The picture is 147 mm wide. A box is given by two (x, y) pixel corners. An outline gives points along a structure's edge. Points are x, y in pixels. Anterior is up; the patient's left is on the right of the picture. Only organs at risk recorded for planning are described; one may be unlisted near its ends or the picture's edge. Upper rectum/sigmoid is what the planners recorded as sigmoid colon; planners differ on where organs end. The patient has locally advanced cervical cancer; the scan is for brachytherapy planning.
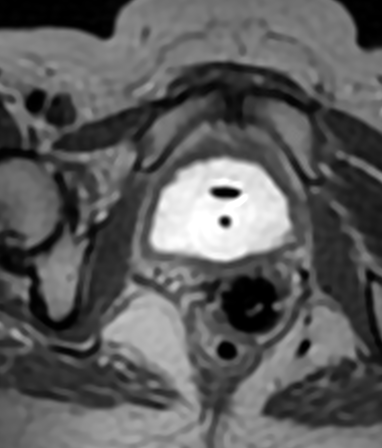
Pelvic MRI for brachytherapy planning, T2-weighted axial section.
Organs at risk on this slice: the bladder and the rectum. The rectum measures 2.5 x 2.7 cm (width x depth).
[{"name": "bladder", "at": "box (141, 138)-(305, 266)"}, {"name": "rectum", "at": "box (191, 308)-(256, 376)"}]